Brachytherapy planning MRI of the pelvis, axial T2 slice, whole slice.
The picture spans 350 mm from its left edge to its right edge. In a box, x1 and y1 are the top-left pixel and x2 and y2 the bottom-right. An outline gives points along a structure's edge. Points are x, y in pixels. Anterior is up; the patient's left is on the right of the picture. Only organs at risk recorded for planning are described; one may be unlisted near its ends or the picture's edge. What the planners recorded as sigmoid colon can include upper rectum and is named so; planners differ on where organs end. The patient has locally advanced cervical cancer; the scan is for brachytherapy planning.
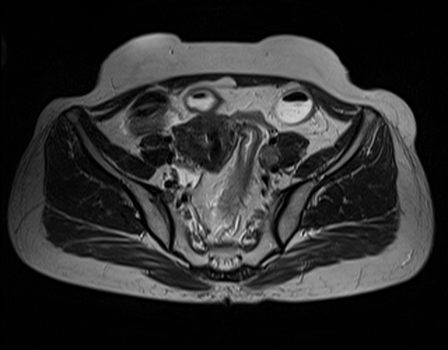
Level: about 7 cm above the center of the femoral heads. Organs at risk on this slice: the upper rectum/sigmoid. The upper rectum/sigmoid is seen to the patient's left of the midline.
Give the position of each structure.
The upper rectum/sigmoid occupies outline 244,125 251,128 258,135 255,160 244,189 242,199 234,206 223,207 220,205 220,199 234,184 238,174 240,153 245,136 241,132 241,128.